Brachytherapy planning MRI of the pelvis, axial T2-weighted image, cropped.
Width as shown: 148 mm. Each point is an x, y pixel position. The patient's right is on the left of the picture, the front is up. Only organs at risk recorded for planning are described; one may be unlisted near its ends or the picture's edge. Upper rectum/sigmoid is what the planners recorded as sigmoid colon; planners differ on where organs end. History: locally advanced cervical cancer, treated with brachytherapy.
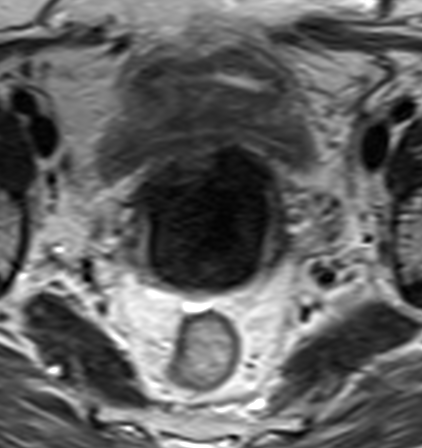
This slice includes the urinary bladder and the rectum. The rectum is 24 x 28 mm in width and depth here.
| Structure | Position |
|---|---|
| urinary bladder | (171, 101) |
| rectum | (207, 354) |